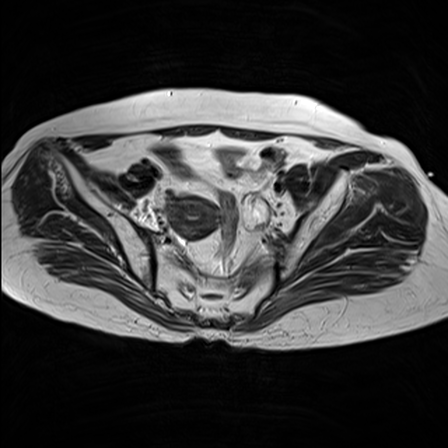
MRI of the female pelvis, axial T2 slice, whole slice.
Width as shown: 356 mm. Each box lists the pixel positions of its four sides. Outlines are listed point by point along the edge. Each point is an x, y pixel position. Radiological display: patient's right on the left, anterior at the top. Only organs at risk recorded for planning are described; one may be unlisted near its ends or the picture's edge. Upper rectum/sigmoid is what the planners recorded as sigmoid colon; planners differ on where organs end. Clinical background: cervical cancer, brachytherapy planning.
The slice passes about 4.5 cm above the center of the femoral heads. Organs at risk on this slice: the upper rectum/sigmoid. The upper rectum/sigmoid is seen across the midline.
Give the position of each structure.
The upper rectum/sigmoid occupies outline (156, 143) (175, 147) (181, 160) (193, 174) (220, 188) (226, 195) (230, 192) (235, 198) (234, 240) (221, 258) (216, 255) (224, 234) (217, 196) (202, 185) (178, 177) (151, 149).